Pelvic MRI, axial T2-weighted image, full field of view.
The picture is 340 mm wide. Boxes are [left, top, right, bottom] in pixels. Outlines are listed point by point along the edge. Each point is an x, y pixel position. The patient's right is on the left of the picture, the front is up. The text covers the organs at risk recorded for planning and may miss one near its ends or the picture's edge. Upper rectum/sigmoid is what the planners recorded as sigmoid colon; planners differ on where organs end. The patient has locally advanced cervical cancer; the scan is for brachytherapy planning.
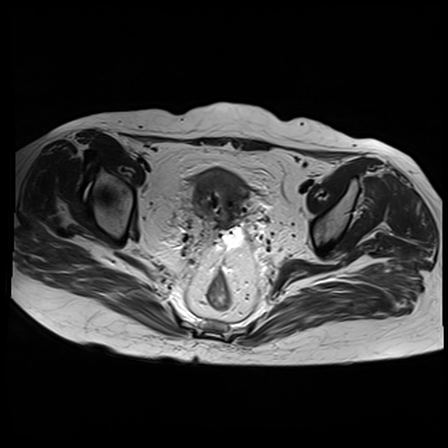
This image is taken about 2.5 cm above the center of the femoral heads. This slice includes the rectum. The rectum is 1.8 x 2.9 cm in width and depth here.
Rectum: outline 219,272 224,275 224,283 230,294 230,301 226,308 216,308 207,298 209,286.